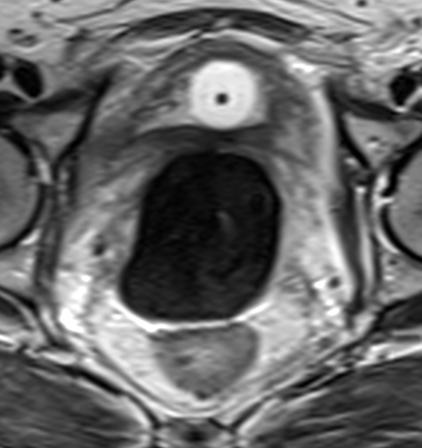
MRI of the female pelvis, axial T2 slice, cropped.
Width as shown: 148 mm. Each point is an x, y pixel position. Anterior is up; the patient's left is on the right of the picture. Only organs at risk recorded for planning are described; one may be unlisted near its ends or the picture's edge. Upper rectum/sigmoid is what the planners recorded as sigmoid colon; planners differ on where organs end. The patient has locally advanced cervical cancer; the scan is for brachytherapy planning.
The urinary bladder measures 76 x 43 mm (width x depth). The rectum is 37 x 28 mm in width and depth here. The urinary bladder and the rectum lie 59 mm apart at their closest.
Urinary bladder: (207, 89).
The rectum lies at (201, 362).